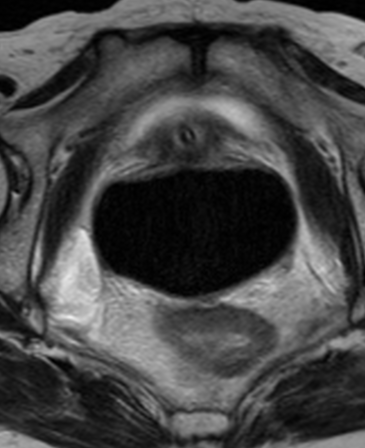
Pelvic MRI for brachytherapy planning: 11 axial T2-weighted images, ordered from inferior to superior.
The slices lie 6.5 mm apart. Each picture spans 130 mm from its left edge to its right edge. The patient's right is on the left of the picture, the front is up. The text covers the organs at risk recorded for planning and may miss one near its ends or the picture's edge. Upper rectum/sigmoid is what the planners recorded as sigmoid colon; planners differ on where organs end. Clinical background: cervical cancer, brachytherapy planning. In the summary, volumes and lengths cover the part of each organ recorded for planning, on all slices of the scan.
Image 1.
Organs at risk on this slice: the urinary bladder and the rectum.
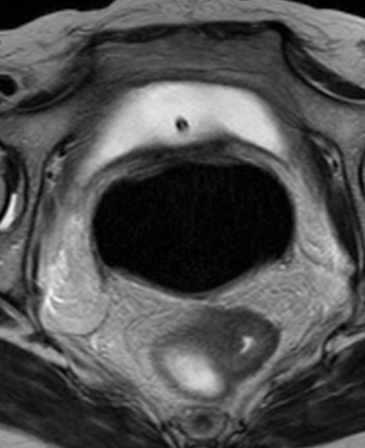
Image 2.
This slice includes the urinary bladder and the rectum. The urinary bladder measures 84 x 48 mm (width x depth). A gap of 54 mm separates the urinary bladder from the rectum on this image.
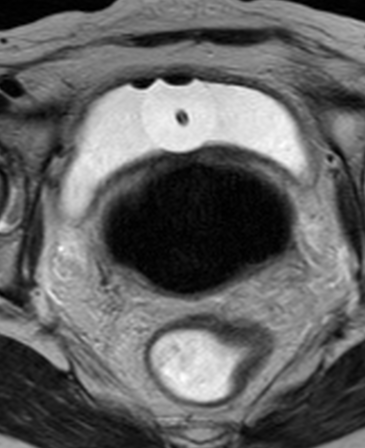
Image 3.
This slice includes the urinary bladder and the rectum.
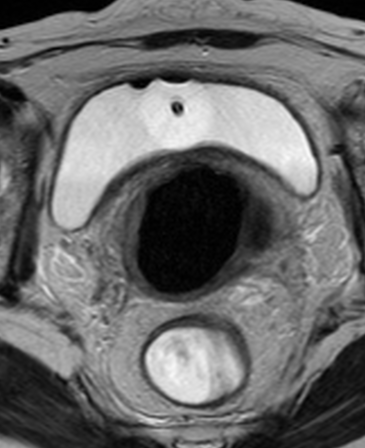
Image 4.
This slice includes the urinary bladder and the rectum. The urinary bladder is 97 x 56 mm in width and depth on this image. The rectum is 38 x 32 mm in width and depth here. The urinary bladder and the rectum lie 44 mm apart at their closest.
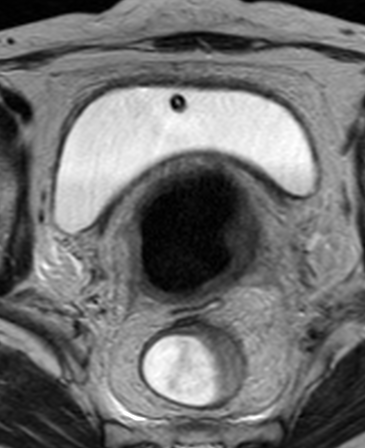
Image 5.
Organs at risk on this image: the urinary bladder and the rectum. The rectum measures 39 x 31 mm (width x depth). The urinary bladder and the rectum lie 46 mm apart at their closest.
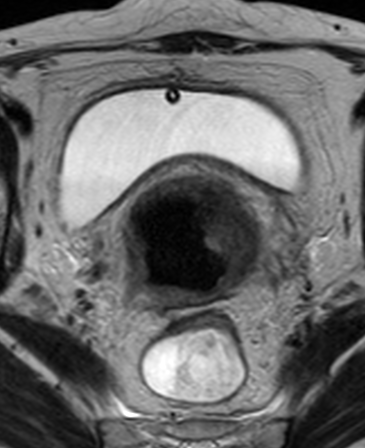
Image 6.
Organs at risk on this slice: the urinary bladder and the rectum. The urinary bladder measures 91 x 53 mm (width x depth). The rectum is 39 x 32 mm in width and depth here.
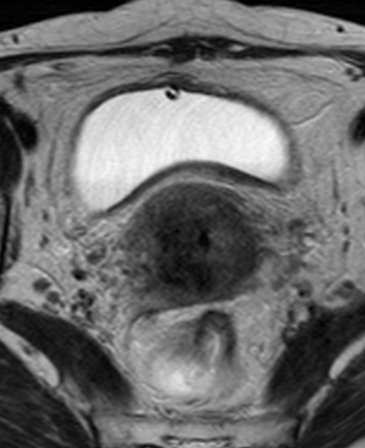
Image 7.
Organs at risk on this image: the urinary bladder and the rectum.
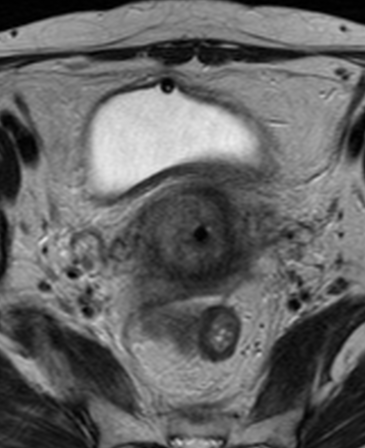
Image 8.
Organs at risk on this slice: the urinary bladder and the upper rectum/sigmoid colon. The upper rectum/sigmoid colon is seen across the midline.
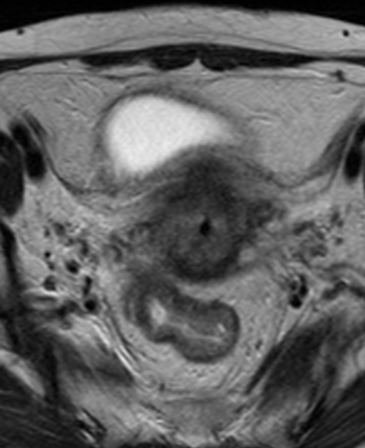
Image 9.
Organs at risk on this slice: the urinary bladder and the upper rectum/sigmoid colon. The urinary bladder measures 53 x 35 mm (width x depth). The upper rectum/sigmoid colon lies across the midline.
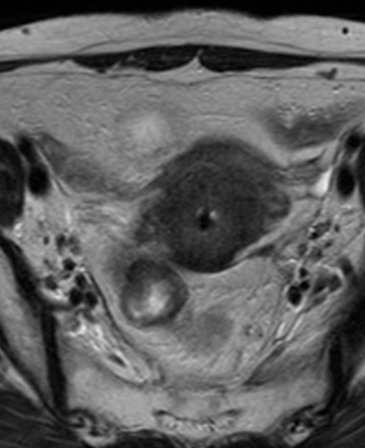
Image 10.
Organs at risk on this image: the urinary bladder and the upper rectum/sigmoid colon. The upper rectum/sigmoid colon lies to the patient's right of the midline.
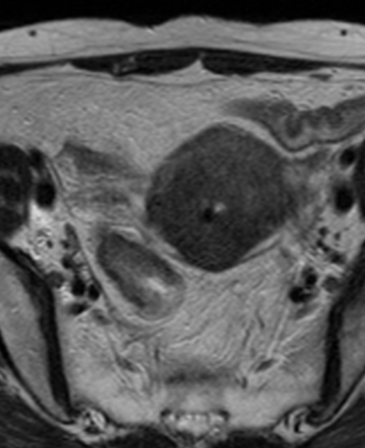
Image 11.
Organs at risk on this slice: the upper rectum/sigmoid colon. The upper rectum/sigmoid colon lies to the patient's right of the midline.
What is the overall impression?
The urinary bladder takes up about 131 mL and is 6.5 cm tall as recorded. Rectum, recorded part: about 44 mL over 4.5 cm. The recorded part of the upper rectum/sigmoid colon is 2.6 cm tall, about 16 mL. The rectum is deepest on image 7 (35 mm front to back).